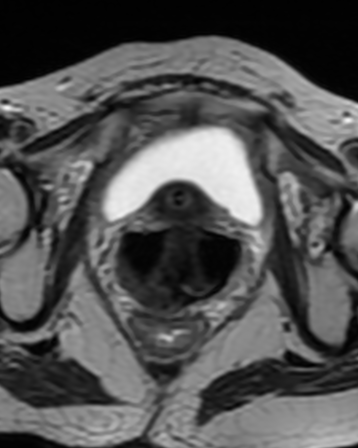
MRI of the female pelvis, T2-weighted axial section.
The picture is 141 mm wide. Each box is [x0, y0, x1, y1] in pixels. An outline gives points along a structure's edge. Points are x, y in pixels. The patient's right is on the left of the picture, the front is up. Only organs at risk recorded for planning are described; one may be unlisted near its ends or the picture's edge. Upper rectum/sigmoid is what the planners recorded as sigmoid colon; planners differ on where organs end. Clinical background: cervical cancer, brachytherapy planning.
Organs at risk on this slice: the urinary bladder and the rectum. The urinary bladder measures 66 x 41 mm (width x depth). A gap of 37 mm separates the urinary bladder from the rectum on this image.
The urinary bladder is seen at outline 188,121 217,121 241,132 260,179 263,222 244,223 223,215 191,183 169,183 126,217 102,218 99,195 112,169 158,132.
The rectum is seen at outline 137,312 163,320 180,320 201,316 204,317 206,325 196,343 183,352 175,355 160,355 153,352 136,328 132,317.